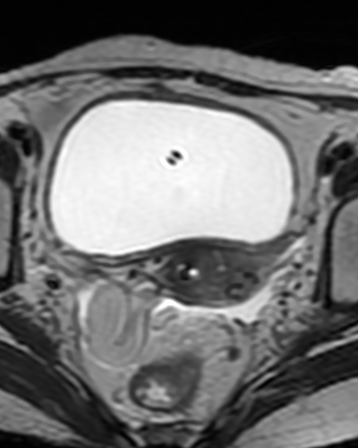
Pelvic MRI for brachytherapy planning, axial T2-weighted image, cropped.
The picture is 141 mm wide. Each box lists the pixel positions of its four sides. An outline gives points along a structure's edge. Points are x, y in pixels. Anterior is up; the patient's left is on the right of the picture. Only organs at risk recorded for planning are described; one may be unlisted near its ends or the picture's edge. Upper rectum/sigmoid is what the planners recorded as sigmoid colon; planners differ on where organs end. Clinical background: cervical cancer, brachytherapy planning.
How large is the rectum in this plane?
The rectum measures 29 x 24 mm (width x depth).
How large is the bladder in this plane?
The bladder is 99 x 66 mm in width and depth on this image.
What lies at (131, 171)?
Bladder.
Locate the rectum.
Box left=129, top=352, right=201, bottom=413.
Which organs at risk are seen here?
Organs at risk on this image: the bladder and the rectum.